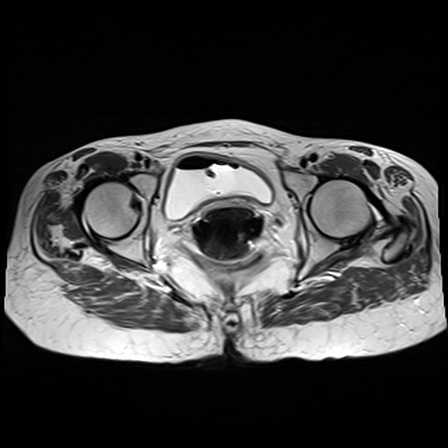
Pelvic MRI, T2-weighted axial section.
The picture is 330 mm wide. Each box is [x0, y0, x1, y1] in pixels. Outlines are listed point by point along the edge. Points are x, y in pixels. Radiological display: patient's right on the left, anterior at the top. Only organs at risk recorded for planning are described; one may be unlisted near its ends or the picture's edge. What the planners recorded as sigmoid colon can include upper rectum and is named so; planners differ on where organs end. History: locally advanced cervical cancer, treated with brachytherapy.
Level: near the widest part of the femoral heads. The urinary bladder measures 8.0 x 5.2 cm (width x depth). A gap of 29 mm separates the urinary bladder from the rectum on this image.
Urinary bladder: outline 199,151 226,154 256,168 272,188 270,202 261,203 241,196 214,198 179,220 167,219 164,195 172,164 182,156.
The rectum occupies outline 262,249 266,251 268,254 265,263 244,283 231,291 221,289 212,277 200,268 196,266 192,261 193,256 199,255 213,265 237,265 248,262.
The right femoral head is seen at outline 107,182 115,182 128,188 130,191 130,207 139,214 139,221 136,226 123,235 102,235 93,227 87,217 87,199 90,193.
The left femoral head is seen at outline 326,181 346,181 360,191 368,209 367,223 361,228 342,235 332,235 324,231 315,223 311,214 310,202 318,188.